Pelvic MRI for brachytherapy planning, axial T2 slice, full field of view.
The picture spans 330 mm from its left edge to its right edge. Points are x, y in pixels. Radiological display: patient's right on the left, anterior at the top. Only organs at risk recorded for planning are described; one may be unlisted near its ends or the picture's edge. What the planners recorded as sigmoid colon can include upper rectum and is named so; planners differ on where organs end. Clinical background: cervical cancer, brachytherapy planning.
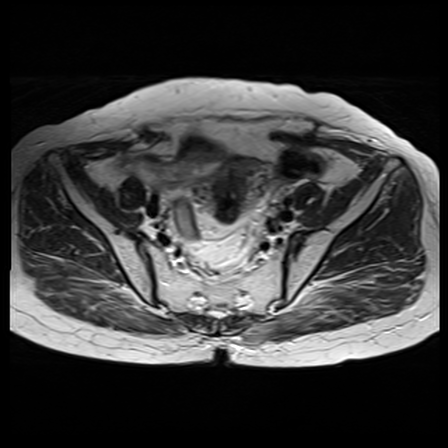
The slice passes about 6.5 cm above the center of the femoral heads. Organs at risk on this slice: the urinary bladder. The urinary bladder measures 37 x 20 mm (width x depth).
[{"name": "urinary bladder", "at": "(191, 147)"}]